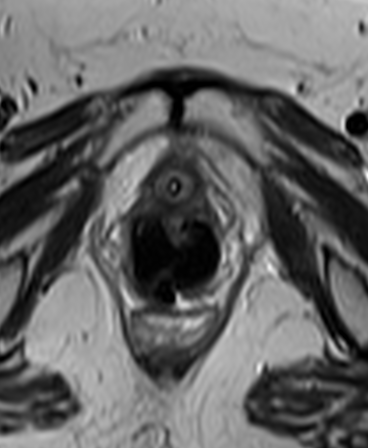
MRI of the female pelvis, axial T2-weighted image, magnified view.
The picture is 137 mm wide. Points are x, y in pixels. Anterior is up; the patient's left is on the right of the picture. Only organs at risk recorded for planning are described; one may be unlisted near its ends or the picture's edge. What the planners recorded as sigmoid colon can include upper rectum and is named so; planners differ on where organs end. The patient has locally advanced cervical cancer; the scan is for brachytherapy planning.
Organs at risk on this slice: the rectum. The rectum is 33 x 16 mm in width and depth here.
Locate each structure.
Rectum: (156, 329).